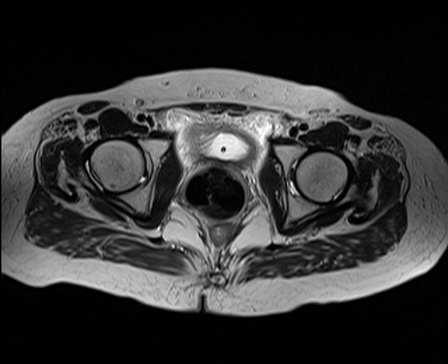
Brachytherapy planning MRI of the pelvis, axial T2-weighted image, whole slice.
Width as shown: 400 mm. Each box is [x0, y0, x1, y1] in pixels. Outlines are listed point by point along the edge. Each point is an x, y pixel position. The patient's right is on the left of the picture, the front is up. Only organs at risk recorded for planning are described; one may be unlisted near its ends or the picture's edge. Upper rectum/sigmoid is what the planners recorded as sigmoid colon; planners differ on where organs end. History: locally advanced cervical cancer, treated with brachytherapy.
The slice passes near the widest part of the femoral heads. Organs at risk on this image: the urinary bladder, the rectum and both femoral heads. The urinary bladder measures 61 x 32 mm (width x depth). The rectum is 22 x 21 mm in width and depth here.
Urinary bladder: box [189, 125, 257, 160].
The rectum lies at box [209, 223, 233, 245].
The right femoral head occupies box [92, 140, 145, 191].
The left femoral head lies at box [297, 151, 346, 199].